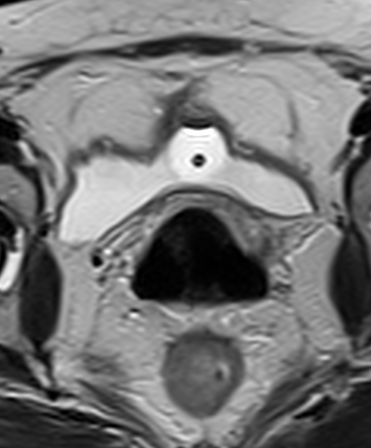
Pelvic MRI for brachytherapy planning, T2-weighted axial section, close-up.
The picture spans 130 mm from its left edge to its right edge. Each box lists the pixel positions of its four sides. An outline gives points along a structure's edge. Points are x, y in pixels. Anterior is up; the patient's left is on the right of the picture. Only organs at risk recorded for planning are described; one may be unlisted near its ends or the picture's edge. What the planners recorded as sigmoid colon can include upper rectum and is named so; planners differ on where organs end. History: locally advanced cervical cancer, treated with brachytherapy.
A gap of 44 mm separates the bladder from the rectum on this image.
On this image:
- Bladder: outline (198, 79) (207, 85) (198, 101) (229, 126) (235, 142) (298, 173) (317, 204) (301, 214) (270, 214) (226, 192) (182, 189) (145, 204) (85, 245) (67, 245) (57, 235) (57, 220) (70, 154) (98, 139) (151, 148) (160, 98)
- Rectum: outline (182, 332) (210, 332) (245, 351) (242, 379) (210, 413) (192, 413) (164, 392) (164, 357)